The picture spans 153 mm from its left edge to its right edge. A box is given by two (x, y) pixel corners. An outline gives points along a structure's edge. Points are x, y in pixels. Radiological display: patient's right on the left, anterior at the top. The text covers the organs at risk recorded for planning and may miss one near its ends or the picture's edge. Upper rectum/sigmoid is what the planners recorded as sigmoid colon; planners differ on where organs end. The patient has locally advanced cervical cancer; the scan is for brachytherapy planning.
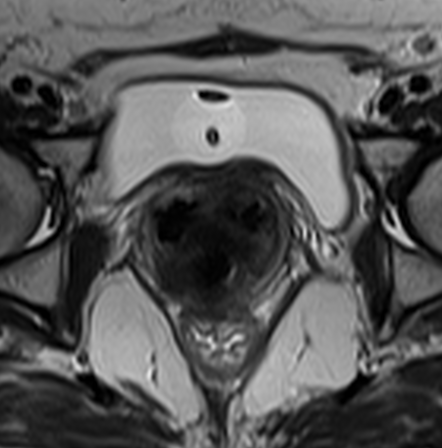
Pelvic MRI for brachytherapy planning, axial T2-weighted image, close-up.
Organs at risk on this slice: the bladder and the rectum. The bladder measures 8.8 x 5.5 cm (width x depth). The bladder and the rectum lie 40 mm apart at their closest.
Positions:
- Bladder: outline (203, 71) (232, 71) (241, 83) (304, 86) (326, 105) (352, 187) (348, 216) (339, 225) (323, 225) (292, 178) (257, 156) (175, 162) (121, 197) (108, 191) (102, 134) (112, 121) (112, 96) (131, 80)
- Rectum: outline (194, 311) (206, 317) (251, 317) (257, 323) (254, 348) (232, 374) (213, 374) (191, 355) (187, 317)